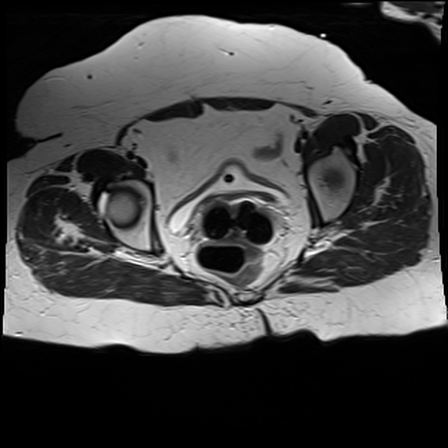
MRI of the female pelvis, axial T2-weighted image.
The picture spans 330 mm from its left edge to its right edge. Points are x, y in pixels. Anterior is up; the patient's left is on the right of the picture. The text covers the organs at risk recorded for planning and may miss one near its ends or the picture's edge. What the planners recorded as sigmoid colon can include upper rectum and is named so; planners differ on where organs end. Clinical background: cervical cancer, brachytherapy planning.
This image is taken about 2 cm cranial to the center of the femoral heads. Organs at risk on this slice: the urinary bladder, the rectum and the right femoral head. The urinary bladder is 93 x 57 mm in width and depth on this image. The rectum is 52 x 37 mm in width and depth here.
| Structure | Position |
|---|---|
| urinary bladder | (234, 177) |
| rectum | (237, 265) |
| right femoral head | (123, 209) |